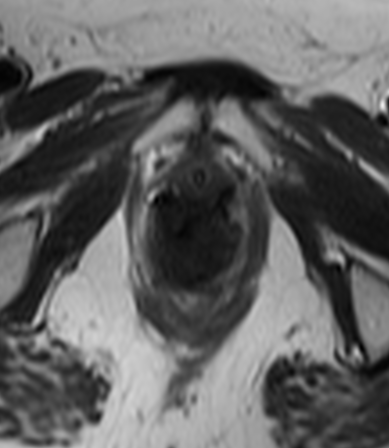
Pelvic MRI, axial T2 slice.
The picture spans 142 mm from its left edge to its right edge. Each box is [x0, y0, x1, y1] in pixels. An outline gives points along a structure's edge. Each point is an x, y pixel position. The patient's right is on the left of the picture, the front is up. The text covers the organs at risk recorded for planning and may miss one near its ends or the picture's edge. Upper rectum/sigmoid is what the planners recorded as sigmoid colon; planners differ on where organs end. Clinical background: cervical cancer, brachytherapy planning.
The rectum measures 2.2 x 1.1 cm (width x depth).
The rectum lies at box [154, 287, 214, 315].